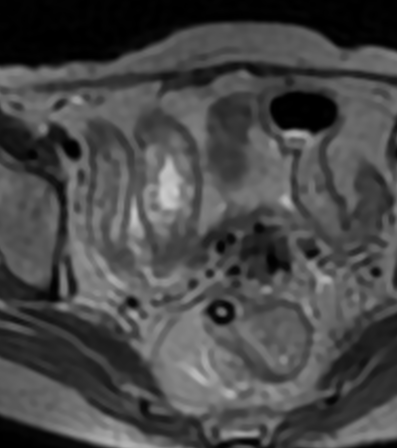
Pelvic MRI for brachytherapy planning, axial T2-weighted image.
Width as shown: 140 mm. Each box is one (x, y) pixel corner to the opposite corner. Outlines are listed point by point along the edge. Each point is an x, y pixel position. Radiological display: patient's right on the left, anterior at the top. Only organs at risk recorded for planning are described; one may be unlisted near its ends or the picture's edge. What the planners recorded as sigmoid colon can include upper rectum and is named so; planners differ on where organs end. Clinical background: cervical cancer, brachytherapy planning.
The rectum is 38 x 30 mm in width and depth here.
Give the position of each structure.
The rectum is seen at outline 223,292 257,307 288,303 303,311 311,324 305,358 282,377 257,372 206,326 206,309.